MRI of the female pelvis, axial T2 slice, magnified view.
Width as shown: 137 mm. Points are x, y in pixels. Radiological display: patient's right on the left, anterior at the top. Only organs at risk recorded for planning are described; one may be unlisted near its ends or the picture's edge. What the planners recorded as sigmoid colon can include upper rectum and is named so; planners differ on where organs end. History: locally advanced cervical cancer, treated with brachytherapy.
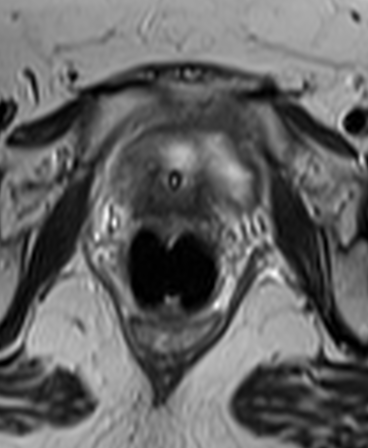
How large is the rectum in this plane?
The rectum measures 3.1 x 1.4 cm (width x depth).
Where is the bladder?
(174, 163).
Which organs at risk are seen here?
This slice includes the bladder and the rectum.
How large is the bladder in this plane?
The bladder measures 5.2 x 3.1 cm (width x depth).
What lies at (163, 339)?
Rectum.